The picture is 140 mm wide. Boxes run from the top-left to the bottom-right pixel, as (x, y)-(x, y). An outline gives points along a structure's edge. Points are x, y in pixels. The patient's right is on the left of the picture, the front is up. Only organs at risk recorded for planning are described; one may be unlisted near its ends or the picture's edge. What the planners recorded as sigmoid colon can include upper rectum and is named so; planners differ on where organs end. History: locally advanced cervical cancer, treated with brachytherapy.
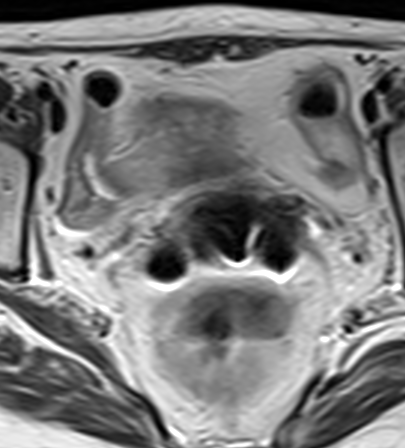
Pelvic MRI for brachytherapy planning, axial T2 slice, magnified view.
The bladder measures 34 x 25 mm (width x depth).
Bladder: outline (162, 96) (210, 99) (234, 108) (237, 135) (231, 147) (201, 165) (171, 159) (141, 126) (144, 105).
The rectum occupies outline (198, 278) (270, 284) (290, 302) (290, 350) (246, 404) (195, 398) (156, 350) (159, 299).